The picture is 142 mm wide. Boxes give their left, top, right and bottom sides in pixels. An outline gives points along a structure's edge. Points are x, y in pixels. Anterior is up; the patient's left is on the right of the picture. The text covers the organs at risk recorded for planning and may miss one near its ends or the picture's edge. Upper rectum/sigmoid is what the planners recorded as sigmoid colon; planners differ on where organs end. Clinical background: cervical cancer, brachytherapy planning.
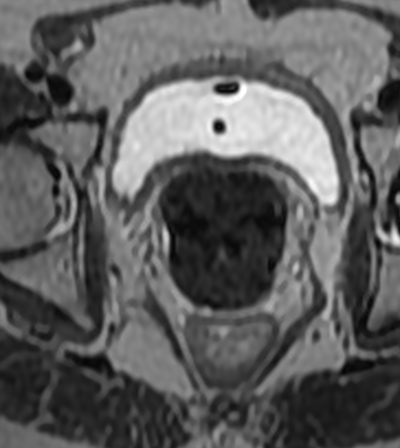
MRI of the female pelvis, axial T2-weighted image, close-up.
The urinary bladder is 86 x 53 mm in width and depth on this image. The rectum is 33 x 26 mm in width and depth here.
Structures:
- Urinary bladder: box left=105, top=59, right=346, bottom=208
- Rectum: box left=185, top=314, right=276, bottom=386